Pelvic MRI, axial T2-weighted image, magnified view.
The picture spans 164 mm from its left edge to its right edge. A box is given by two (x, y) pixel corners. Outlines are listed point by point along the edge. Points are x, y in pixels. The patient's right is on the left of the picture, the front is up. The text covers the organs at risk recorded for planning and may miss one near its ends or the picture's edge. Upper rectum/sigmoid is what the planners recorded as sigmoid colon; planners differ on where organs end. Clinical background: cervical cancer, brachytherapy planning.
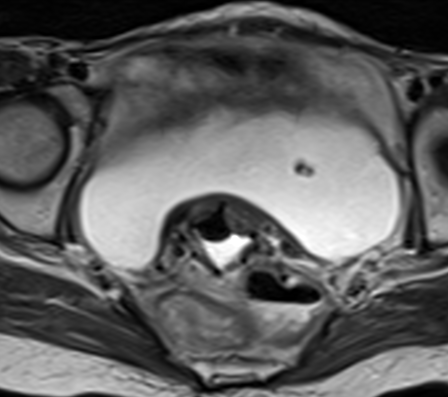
The upper rectum/sigmoid lies across the midline. The upper rectum/sigmoid lies 9 mm from the urinary bladder.
Positions:
- Urinary bladder: outline (215, 104) (262, 109) (326, 104) (355, 117) (387, 151) (403, 194) (403, 215) (392, 236) (350, 257) (323, 260) (244, 199) (204, 196) (167, 215) (159, 252) (146, 268) (114, 270) (96, 260) (77, 223) (93, 162) (122, 136)
- Upper rectum/sigmoid: outline (255, 265) (302, 276) (326, 294) (326, 315) (297, 344) (202, 350) (175, 342) (162, 326) (157, 305) (165, 294) (175, 289) (228, 294)